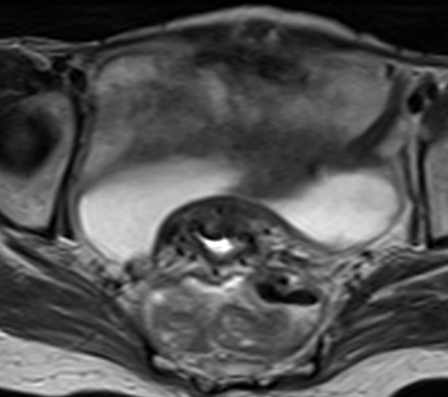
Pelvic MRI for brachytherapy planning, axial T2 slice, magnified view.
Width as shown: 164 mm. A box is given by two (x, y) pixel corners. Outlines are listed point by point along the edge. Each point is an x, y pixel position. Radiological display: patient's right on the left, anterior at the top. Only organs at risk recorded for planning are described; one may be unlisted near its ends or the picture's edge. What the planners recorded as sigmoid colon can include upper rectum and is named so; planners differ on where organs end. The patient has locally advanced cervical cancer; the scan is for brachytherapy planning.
The urinary bladder measures 12.0 x 4.2 cm (width x depth). The upper rectum/sigmoid colon is seen across the midline.
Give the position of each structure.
The urinary bladder is seen at box (77, 148)-(403, 261).
The upper rectum/sigmoid colon lies at box (143, 275)-(327, 353).